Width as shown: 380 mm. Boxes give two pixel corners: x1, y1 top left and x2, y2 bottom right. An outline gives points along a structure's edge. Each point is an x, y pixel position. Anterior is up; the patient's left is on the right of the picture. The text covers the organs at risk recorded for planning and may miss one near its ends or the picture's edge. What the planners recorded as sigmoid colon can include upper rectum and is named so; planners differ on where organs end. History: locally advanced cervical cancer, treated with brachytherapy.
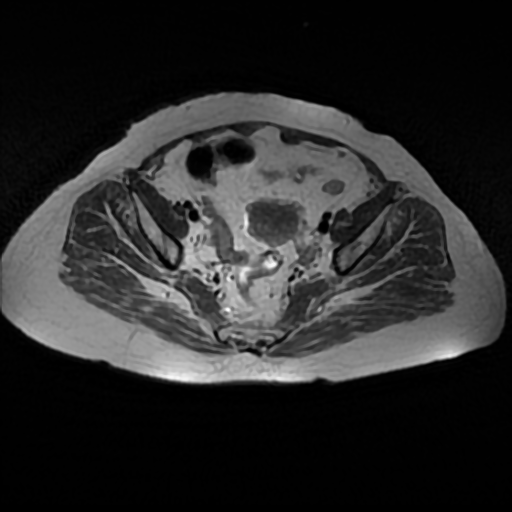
Pelvic MRI for brachytherapy planning, T2-weighted axial section, whole slice.
This image is taken about 4.5 cm above the center of the femoral heads. Organs at risk on this slice: the upper rectum/sigmoid colon. The upper rectum/sigmoid colon is seen across the midline.
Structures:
- Upper rectum/sigmoid colon: outline 269,251 277,251 280,253 282,259 281,267 268,275 258,275 252,277 244,289 239,289 238,276 242,268 248,263 260,260